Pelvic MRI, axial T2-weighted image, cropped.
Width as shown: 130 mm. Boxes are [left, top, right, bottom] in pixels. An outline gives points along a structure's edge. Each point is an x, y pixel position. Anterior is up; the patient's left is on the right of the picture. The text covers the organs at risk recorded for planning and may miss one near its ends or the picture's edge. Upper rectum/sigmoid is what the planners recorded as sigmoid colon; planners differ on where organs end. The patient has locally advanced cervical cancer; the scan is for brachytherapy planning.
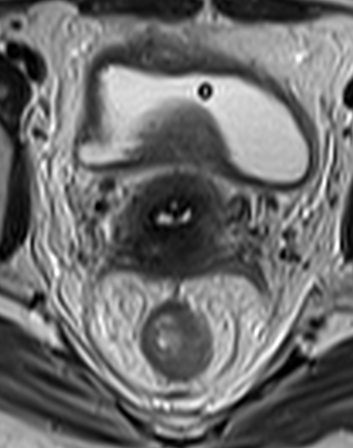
This slice includes the urinary bladder and the rectum. The urinary bladder measures 89 x 55 mm (width x depth). The rectum is 24 x 30 mm in width and depth here.
Positions:
- Urinary bladder: box [75, 37, 315, 186]
- Rectum: box [143, 299, 206, 380]